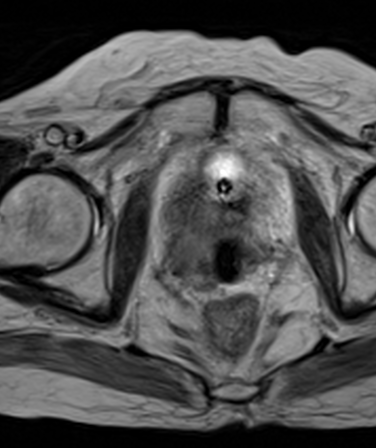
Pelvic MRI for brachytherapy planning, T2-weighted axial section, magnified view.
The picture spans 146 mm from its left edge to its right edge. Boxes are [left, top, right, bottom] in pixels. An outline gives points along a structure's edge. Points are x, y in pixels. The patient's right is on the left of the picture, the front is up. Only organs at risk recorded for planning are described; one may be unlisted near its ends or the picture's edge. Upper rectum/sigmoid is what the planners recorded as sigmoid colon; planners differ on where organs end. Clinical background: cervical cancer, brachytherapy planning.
The urinary bladder is 20 x 14 mm in width and depth on this image.
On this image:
- Urinary bladder: outline 220,146 235,146 241,151 243,155 243,172 239,178 235,180 205,178 195,170 193,157 197,151 201,148 218,148
- Rectum: outline 222,294 252,294 260,303 254,328 235,355 214,347 205,322 208,300